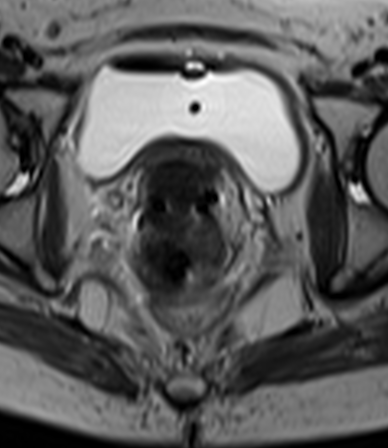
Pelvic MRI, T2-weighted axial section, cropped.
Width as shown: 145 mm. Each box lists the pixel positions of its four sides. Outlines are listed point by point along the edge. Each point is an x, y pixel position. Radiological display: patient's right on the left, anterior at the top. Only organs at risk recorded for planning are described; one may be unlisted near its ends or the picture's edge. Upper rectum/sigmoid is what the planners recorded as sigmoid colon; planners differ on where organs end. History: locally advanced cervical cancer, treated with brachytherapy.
This slice includes the urinary bladder and the rectum. The urinary bladder is 8.8 x 5.2 cm in width and depth on this image. The rectum measures 3.2 x 1.7 cm (width x depth). The urinary bladder and the rectum lie 40 mm apart at their closest.
The urinary bladder lies at outline (125, 53) (216, 53) (281, 76) (294, 86) (310, 141) (304, 174) (288, 190) (265, 190) (219, 144) (167, 138) (105, 177) (86, 177) (79, 170) (86, 79).
Rectum: outline (219, 291) (229, 291) (235, 297) (235, 310) (213, 333) (180, 333) (174, 327) (167, 327) (154, 314) (154, 307) (161, 301) (180, 304) (200, 297) (213, 297).